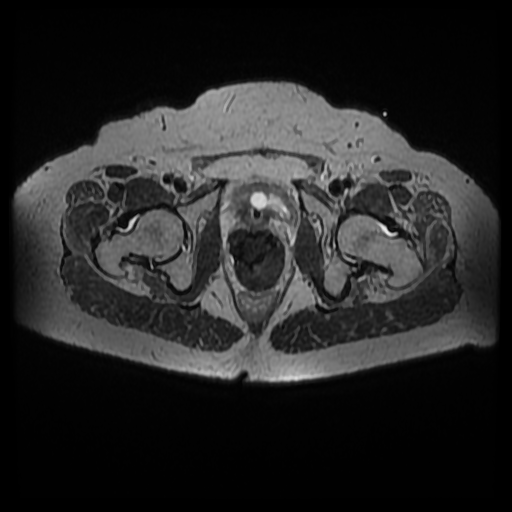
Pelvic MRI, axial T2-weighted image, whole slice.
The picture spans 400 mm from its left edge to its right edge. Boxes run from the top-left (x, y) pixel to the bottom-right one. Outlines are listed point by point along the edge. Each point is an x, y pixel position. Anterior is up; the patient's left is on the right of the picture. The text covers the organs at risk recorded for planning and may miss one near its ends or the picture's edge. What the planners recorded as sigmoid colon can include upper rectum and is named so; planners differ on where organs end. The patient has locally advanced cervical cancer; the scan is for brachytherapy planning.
Level: about 1.5 cm below the center of the femoral heads. The bladder and the rectum lie 54 mm apart at their closest.
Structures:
- Bladder: outline 245,183 275,184 294,205 294,217 291,220 279,220 265,216 258,223 248,219 238,221 233,215 232,198 235,191
- Rectum: outline 269,291 274,291 277,294 275,302 260,319 257,321 249,320 241,310 238,296 241,293 257,295